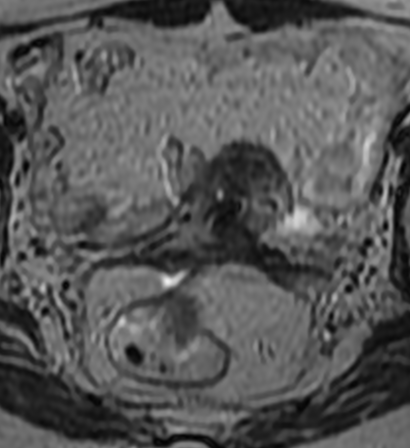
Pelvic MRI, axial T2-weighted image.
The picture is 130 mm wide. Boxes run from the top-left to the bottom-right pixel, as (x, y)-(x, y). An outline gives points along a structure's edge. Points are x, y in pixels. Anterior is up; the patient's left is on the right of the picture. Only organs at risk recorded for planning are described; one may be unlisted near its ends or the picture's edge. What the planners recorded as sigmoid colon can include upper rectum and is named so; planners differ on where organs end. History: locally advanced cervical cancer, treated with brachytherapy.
This slice includes the rectum. The rectum measures 3.7 x 3.0 cm (width x depth).
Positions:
- Rectum: box (109, 292)-(224, 386)